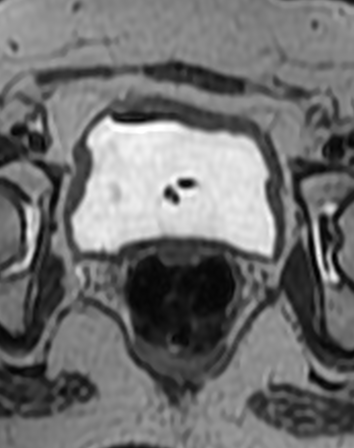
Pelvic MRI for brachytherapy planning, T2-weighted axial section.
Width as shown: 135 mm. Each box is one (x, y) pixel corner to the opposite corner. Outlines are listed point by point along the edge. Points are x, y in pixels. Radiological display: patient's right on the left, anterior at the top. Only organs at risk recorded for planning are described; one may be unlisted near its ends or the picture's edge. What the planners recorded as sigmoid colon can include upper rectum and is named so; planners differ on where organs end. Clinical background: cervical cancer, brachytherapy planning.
The bladder is 84 x 62 mm in width and depth on this image.
The bladder occupies outline 144,99 243,113 269,134 282,163 286,208 275,257 261,259 195,241 154,241 120,257 85,255 70,245 66,185 85,130 105,109.